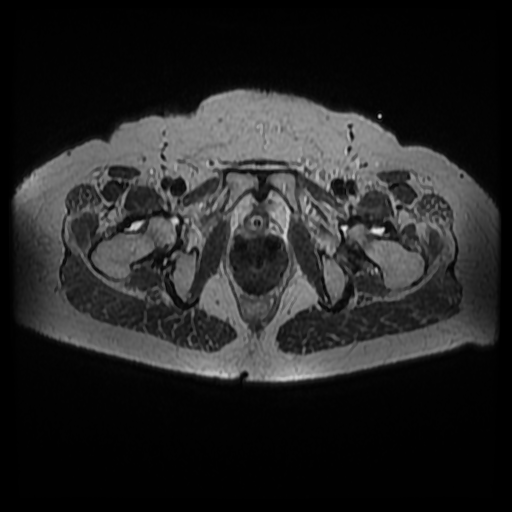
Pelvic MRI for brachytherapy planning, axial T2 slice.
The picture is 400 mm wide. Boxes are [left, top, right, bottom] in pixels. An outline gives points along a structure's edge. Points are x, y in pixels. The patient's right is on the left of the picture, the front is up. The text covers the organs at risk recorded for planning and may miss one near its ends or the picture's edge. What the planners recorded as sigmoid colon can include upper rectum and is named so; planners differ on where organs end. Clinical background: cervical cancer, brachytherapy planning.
The slice passes about 2 cm caudal to the center of the femoral heads. The rectum measures 29 x 20 mm (width x depth).
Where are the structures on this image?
Rectum: box [238, 295, 274, 319].